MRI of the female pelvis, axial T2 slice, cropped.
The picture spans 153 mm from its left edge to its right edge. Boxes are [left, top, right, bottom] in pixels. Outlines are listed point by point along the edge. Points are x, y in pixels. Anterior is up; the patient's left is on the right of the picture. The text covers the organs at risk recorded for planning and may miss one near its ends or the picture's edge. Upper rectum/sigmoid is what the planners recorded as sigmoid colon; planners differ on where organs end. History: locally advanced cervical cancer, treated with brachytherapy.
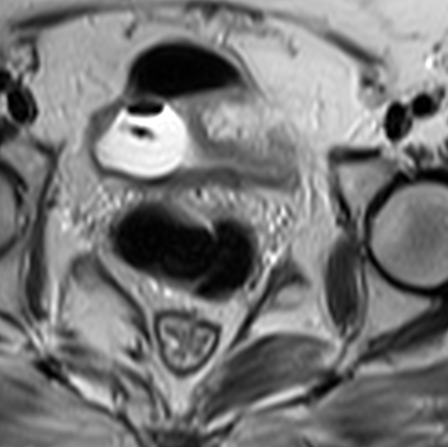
Organs at risk on this slice: the bladder and the rectum. The bladder is 7.2 x 5.2 cm in width and depth on this image. The rectum measures 2.4 x 2.2 cm (width x depth).
Bladder: box [91, 36, 302, 189].
The rectum lies at box [153, 310, 222, 375].